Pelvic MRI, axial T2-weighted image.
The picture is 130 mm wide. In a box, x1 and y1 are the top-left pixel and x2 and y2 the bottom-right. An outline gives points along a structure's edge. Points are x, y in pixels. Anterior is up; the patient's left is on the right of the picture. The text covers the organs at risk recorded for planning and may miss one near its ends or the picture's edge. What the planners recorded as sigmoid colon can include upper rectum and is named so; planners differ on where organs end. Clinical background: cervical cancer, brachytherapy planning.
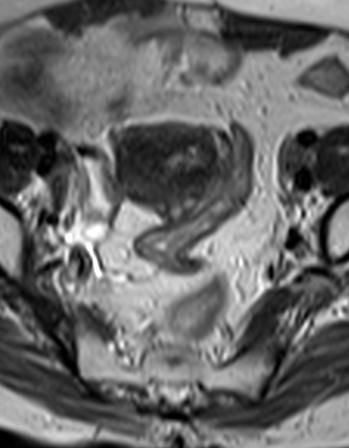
Organs at risk on this image: the upper rectum/sigmoid colon. This slice cuts the upper rectum/sigmoid colon in two places.
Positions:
- Upper rectum/sigmoid colon (part 1): outline 234,125 243,131 246,147 256,156 256,181 246,200 221,228 184,246 203,262 197,271 150,265 135,249 135,240 159,221 187,215 225,181 231,150 228,131
- Upper rectum/sigmoid colon (part 2): box x1=165 y1=276 x2=229 y2=337